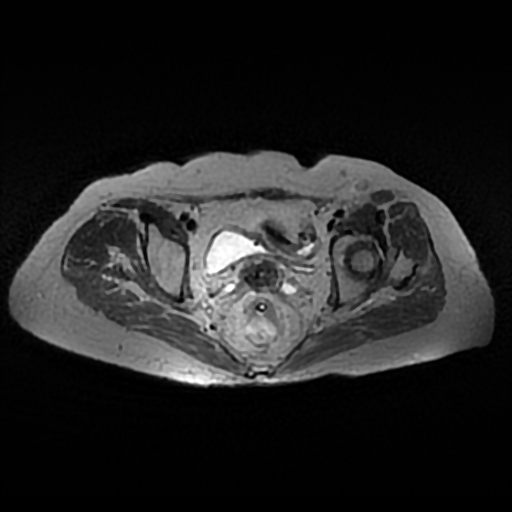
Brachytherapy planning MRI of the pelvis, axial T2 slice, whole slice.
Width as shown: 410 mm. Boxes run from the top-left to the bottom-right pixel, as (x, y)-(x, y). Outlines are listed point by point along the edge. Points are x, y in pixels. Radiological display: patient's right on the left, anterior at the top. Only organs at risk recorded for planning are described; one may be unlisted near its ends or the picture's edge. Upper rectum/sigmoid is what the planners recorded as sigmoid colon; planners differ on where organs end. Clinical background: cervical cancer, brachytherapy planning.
The slice passes about 2 cm cranial to the center of the femoral heads.
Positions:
- Urinary bladder: outline (265, 221) (277, 223) (288, 241) (293, 241) (307, 225) (315, 228) (322, 240) (322, 247) (317, 263) (310, 272) (300, 272) (282, 258) (268, 253) (249, 254) (225, 269) (212, 274) (206, 272) (203, 261) (208, 242) (215, 231) (227, 224) (251, 230)
- Rectum: outline (250, 298) (265, 298) (283, 312) (280, 332) (270, 343) (263, 346) (251, 345) (246, 340) (242, 331) (241, 306)
- Left femoral head: outline (363, 249) (372, 253) (373, 263) (366, 270) (354, 270) (350, 266) (350, 259) (355, 252)